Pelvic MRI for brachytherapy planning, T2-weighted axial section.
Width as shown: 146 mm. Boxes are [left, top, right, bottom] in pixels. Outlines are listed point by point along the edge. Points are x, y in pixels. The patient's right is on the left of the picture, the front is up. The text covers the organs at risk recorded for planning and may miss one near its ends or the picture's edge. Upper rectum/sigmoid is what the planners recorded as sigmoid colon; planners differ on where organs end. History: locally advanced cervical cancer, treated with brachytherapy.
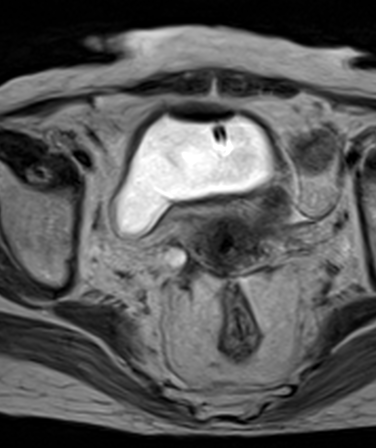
The bladder measures 65 x 54 mm (width x depth).
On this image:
- Bladder: outline 161,102 205,104 260,119 275,140 275,172 269,182 241,195 172,203 146,233 119,239 110,231 110,197 125,170 125,148 131,131
- Rectum: outline 233,284 243,288 246,298 252,305 260,326 260,343 256,351 243,360 231,357 220,347 224,292